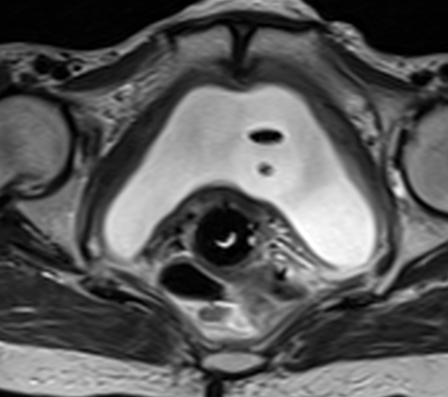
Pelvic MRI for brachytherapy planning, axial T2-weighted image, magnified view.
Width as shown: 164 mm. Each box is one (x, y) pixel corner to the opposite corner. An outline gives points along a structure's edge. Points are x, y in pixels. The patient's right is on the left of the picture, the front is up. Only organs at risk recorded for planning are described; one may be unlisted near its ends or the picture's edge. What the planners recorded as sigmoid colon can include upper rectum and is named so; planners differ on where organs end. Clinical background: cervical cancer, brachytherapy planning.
The urinary bladder measures 10.3 x 6.9 cm (width x depth). The urinary bladder and the rectum lie 10 mm apart at their closest.
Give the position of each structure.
The urinary bladder lies at outline 202,83 286,85 307,101 358,162 376,204 379,239 363,262 350,268 326,262 278,207 228,183 196,188 133,255 107,252 101,241 107,207 181,99.
The rectum occupies outline 170,257 181,257 220,281 239,281 255,270 278,268 294,278 299,302 284,323 255,339 210,336 173,297 159,289 157,270.